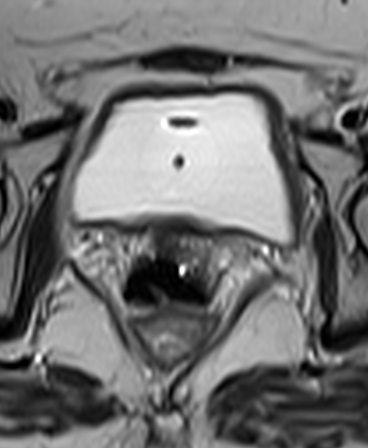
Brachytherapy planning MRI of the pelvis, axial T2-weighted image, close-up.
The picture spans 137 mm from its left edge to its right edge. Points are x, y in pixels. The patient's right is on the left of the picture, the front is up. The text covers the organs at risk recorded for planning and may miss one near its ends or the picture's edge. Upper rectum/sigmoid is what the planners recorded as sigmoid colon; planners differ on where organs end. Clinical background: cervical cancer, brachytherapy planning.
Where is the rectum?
(167, 339).
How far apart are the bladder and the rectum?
The bladder and the rectum lie 32 mm apart at their closest.
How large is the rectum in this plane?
The rectum measures 3.1 x 2.0 cm (width x depth).
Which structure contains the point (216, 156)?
Bladder.
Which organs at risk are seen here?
This slice includes the bladder and the rectum.